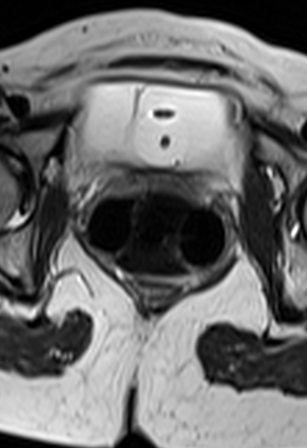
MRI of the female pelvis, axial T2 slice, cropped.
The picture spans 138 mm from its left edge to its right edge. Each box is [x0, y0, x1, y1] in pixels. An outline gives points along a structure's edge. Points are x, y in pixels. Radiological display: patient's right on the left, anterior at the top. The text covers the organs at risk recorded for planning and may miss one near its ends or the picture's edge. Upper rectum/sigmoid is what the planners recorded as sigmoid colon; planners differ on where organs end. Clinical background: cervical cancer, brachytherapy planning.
The bladder is 74 x 42 mm in width and depth on this image. The rectum measures 21 x 15 mm (width x depth). A gap of 51 mm separates the bladder from the rectum on this image.
The bladder is seen at outline 112,76 148,76 165,84 193,84 234,95 237,129 226,156 212,168 98,165 81,159 76,145 81,90 90,81.
The rectum lies at outline 140,279 148,279 151,281 168,281 173,284 176,290 173,301 159,309 148,309 143,307 131,293 134,281.